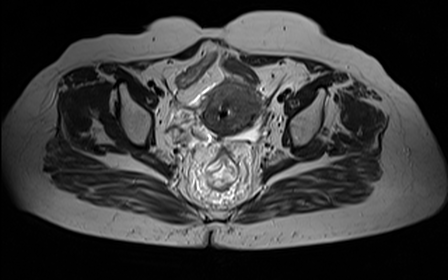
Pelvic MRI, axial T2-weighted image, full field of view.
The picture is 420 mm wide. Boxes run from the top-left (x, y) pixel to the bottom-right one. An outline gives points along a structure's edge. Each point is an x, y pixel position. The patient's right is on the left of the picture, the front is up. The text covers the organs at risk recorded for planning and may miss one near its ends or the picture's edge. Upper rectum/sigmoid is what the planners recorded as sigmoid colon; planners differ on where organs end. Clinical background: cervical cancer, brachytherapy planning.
This image is taken about 3 cm above the center of the femoral heads. The bladder is 37 x 29 mm in width and depth on this image.
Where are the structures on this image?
The bladder occupies outline 226,53 233,55 238,60 241,60 249,66 254,70 259,80 256,83 252,83 240,74 237,74 233,72 228,72 221,65 221,58.
The rectum occupies outline 223,147 233,157 238,172 226,188 213,189 206,182 206,171.